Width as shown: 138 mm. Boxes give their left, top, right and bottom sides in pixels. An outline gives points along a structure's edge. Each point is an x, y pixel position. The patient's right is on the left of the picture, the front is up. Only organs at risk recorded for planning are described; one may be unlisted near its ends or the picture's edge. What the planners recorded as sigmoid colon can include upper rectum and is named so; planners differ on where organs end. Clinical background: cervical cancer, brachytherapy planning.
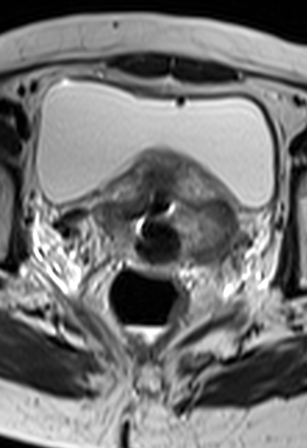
Pelvic MRI for brachytherapy planning, T2-weighted axial section, close-up.
This slice includes the urinary bladder and the rectum. The urinary bladder is 11.0 x 5.9 cm in width and depth on this image. The rectum measures 3.4 x 4.0 cm (width x depth). A gap of 36 mm separates the urinary bladder from the rectum on this image.
The urinary bladder occupies outline (62, 79) (106, 79) (145, 93) (234, 93) (256, 101) (276, 143) (279, 187) (273, 201) (265, 206) (243, 204) (206, 168) (179, 151) (145, 151) (123, 176) (70, 204) (43, 201) (37, 187) (40, 109) (48, 87).
The rectum is seen at outline (126, 265) (162, 273) (181, 284) (184, 290) (184, 307) (179, 318) (162, 340) (148, 351) (134, 348) (115, 320) (112, 287) (120, 268).